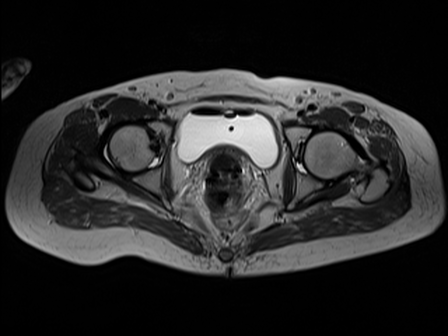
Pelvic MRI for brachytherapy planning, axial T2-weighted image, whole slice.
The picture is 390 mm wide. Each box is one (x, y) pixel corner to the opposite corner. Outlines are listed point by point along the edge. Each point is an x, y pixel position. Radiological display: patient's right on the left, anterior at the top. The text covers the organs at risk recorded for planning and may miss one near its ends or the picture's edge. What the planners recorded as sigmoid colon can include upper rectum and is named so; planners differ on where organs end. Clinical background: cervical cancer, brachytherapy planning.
The slice passes near the center of the femoral heads. Organs at risk on this image: the urinary bladder, the rectum and both femoral heads. The urinary bladder measures 9.1 x 5.4 cm (width x depth). The rectum is 2.9 x 1.7 cm in width and depth here. In this plane the right femoral head is 4.4 cm across and the left 4.8 cm.
[{"name": "urinary bladder", "at": "outline 196,107 224,107 263,112 275,121 279,132 279,160 272,165 261,167 234,144 212,147 191,161 179,160 177,157 178,126 184,116"}, {"name": "rectum", "at": "outline 238,210 244,210 247,213 247,217 234,228 220,227 214,221 214,217 219,213 233,213"}, {"name": "right femoral head", "at": "outline 123,125 142,126 153,139 153,160 139,171 116,168 111,161 111,139"}, {"name": "left femoral head", "at": "outline 315,132 343,133 349,139 356,153 356,165 349,172 339,177 315,175 304,160 304,151 307,143"}]